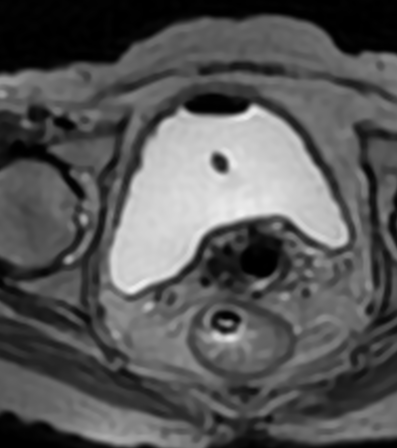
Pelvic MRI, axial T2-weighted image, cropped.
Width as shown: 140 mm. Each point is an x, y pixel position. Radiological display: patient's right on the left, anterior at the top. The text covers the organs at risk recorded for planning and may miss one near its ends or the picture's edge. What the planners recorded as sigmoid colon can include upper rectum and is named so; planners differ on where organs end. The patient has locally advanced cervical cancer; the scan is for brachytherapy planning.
Organs at risk on this slice: the bladder and the rectum. The bladder and the rectum lie 13 mm apart at their closest.
The bladder lies at (217, 154).
Rectum: (261, 337).